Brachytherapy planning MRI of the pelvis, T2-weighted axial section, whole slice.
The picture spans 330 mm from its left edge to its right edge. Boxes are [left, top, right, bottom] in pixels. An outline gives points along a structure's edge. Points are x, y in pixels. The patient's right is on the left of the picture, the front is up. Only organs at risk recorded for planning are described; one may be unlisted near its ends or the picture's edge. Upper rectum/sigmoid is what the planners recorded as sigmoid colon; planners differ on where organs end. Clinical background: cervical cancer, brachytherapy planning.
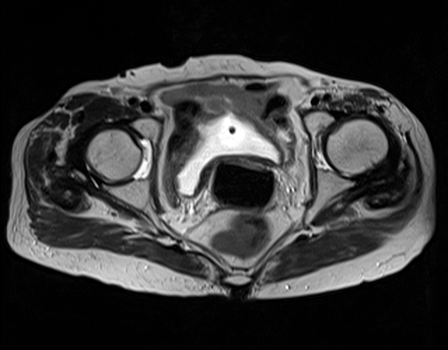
The slice passes near the widest part of the femoral heads. Organs at risk on this image: the urinary bladder, the rectum and both femoral heads. The urinary bladder measures 79 x 64 mm (width x depth).
[{"name": "urinary bladder", "at": "outline 226,111 241,114 259,125 280,147 280,158 270,161 252,154 219,154 196,193 192,196 177,195 174,181 193,146 193,122 200,115"}, {"name": "rectum", "at": "outline 238,214 261,217 268,223 268,240 252,254 226,251 214,244 214,235 219,231 230,228 231,221"}, {"name": "right femoral head", "at": "outline 105,129 125,132 140,151 140,160 133,171 119,181 100,177 88,164 91,139"}, {"name": "left femoral head", "at": "outline 357,119 370,121 387,140 387,147 368,167 346,172 332,160 328,140 345,123"}]